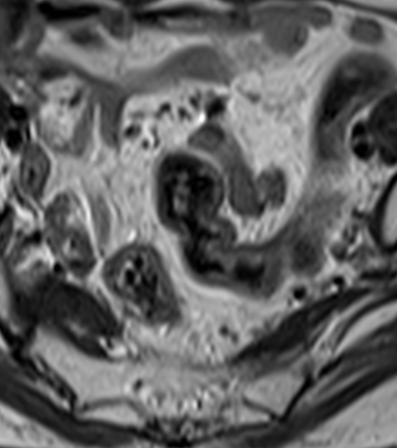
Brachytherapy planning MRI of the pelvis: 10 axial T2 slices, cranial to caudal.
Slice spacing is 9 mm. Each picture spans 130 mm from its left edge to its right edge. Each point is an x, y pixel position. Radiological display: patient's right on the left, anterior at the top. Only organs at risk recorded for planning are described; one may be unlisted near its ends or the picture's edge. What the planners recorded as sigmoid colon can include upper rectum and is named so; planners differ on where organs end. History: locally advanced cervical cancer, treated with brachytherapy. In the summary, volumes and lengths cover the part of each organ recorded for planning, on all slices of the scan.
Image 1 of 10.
Points: upper rectum/sigmoid (145, 282). The upper rectum/sigmoid is seen to the patient's right of the midline.
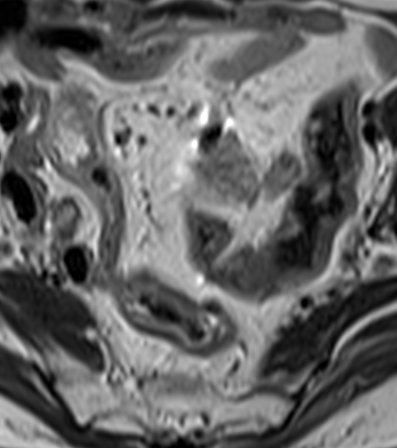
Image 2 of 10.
Points: upper rectum/sigmoid (152, 306). The upper rectum/sigmoid is seen across the midline.
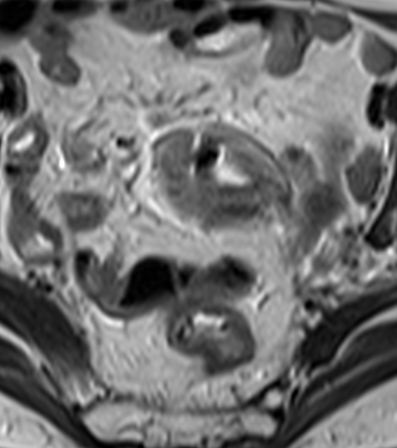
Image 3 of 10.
Points: upper rectum/sigmoid (205, 312). The upper rectum/sigmoid is seen across the midline.
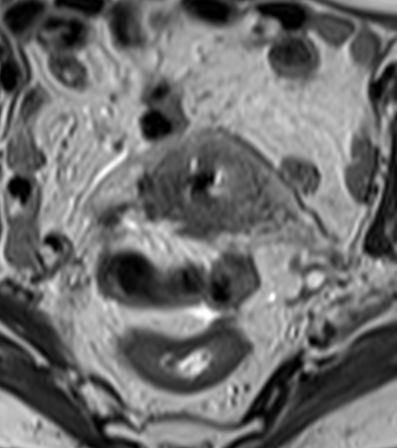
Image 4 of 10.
Points: upper rectum/sigmoid (122, 279). The upper rectum/sigmoid is seen across the midline.
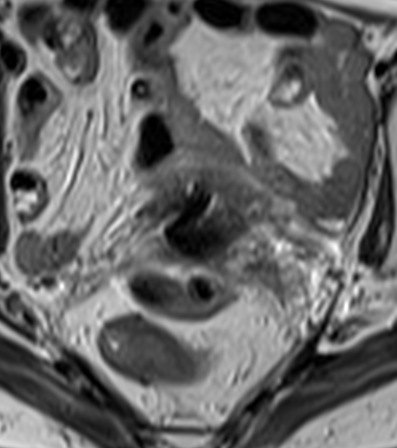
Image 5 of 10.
Points: bladder (135, 85), rectum (138, 349).
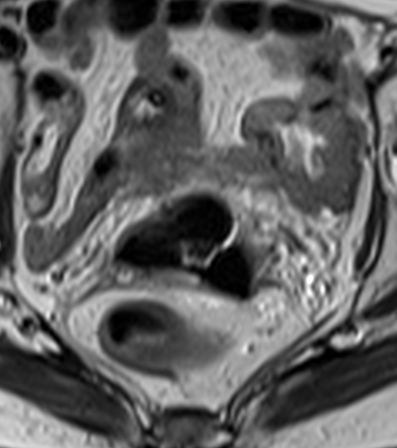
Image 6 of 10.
Points: bladder (148, 105), rectum (148, 336).
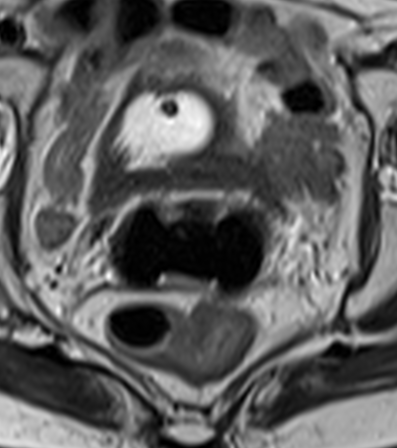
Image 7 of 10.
Points: bladder (162, 128), rectum (199, 346). The rectum is 4.9 x 3.0 cm in width and depth here.
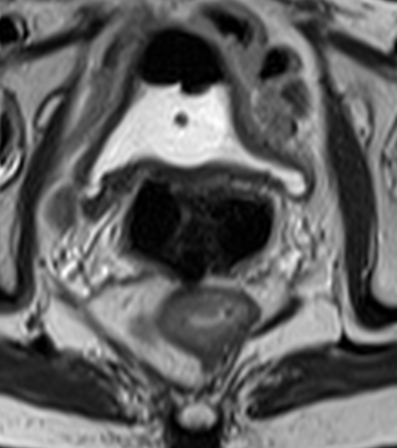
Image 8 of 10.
Points: bladder (179, 105), rectum (209, 326). The rectum is 3.1 x 2.5 cm in width and depth here. The bladder and the rectum lie 37 mm apart at their closest.
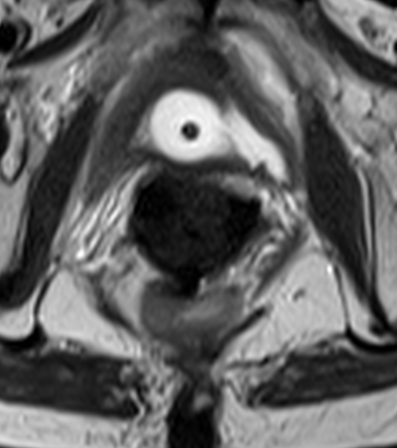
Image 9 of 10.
Points: bladder (179, 102), rectum (185, 319).
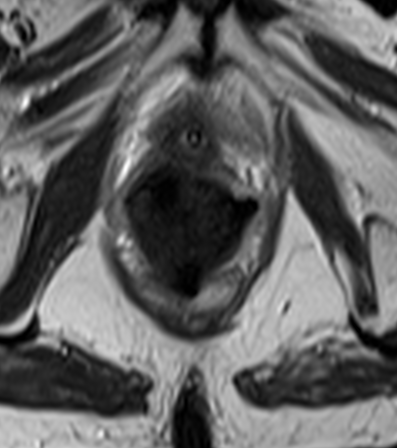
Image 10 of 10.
Points: rectum (199, 302). The rectum measures 3.2 x 1.9 cm (width x depth).
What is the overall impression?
- Bladder, as recorded: about 53 mL, 4.8 cm tall.
- Rectum, recorded part: about 37 mL over 5.4 cm.
- Upper rectum/sigmoid, recorded part: about 30 mL over 3.3 cm in height.
- The rectum is deepest on image 7 (30 mm front to back).